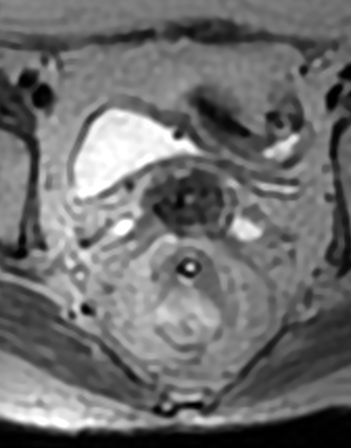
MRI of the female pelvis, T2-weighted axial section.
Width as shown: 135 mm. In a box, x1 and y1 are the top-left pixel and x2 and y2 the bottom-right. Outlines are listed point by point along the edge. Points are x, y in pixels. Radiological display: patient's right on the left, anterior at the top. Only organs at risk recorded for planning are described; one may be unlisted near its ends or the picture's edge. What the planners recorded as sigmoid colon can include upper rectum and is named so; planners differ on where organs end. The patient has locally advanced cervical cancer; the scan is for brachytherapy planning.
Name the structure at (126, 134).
Urinary bladder.
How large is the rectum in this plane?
The rectum is 3.4 x 3.9 cm in width and depth here.
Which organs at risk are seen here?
This slice includes the urinary bladder and the rectum.
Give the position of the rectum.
Box x1=146 y1=248 x2=235 y2=350.
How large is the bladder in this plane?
The urinary bladder is 9.6 x 4.3 cm in width and depth on this image.